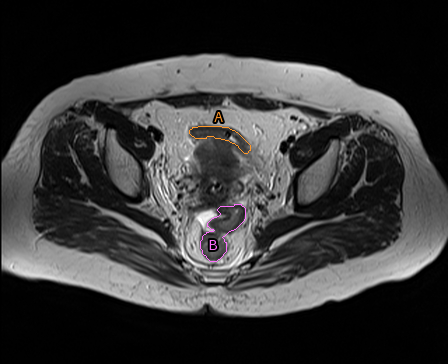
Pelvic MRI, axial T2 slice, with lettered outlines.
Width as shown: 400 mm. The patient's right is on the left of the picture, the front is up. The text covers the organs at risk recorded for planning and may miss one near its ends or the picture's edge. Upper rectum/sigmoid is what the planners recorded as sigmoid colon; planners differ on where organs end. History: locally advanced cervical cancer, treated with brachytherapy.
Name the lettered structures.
A: urinary bladder
B: upper rectum/sigmoid colon
The slice passes about 3.5 cm above the center of the femoral heads. The upper rectum/sigmoid colon is seen across the midline.